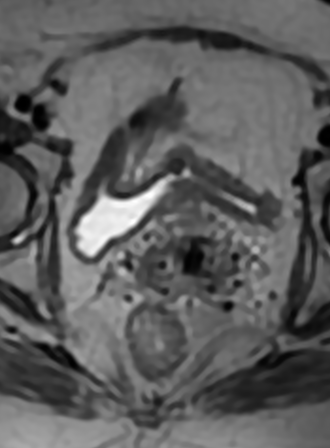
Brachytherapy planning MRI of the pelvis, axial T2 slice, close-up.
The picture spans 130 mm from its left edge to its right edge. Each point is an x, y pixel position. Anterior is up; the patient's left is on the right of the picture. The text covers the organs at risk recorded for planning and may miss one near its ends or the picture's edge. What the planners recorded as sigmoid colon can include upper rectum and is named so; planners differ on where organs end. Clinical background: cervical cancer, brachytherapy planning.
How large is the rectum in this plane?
The rectum measures 2.2 x 3.0 cm (width x depth).
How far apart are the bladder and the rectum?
A gap of 24 mm separates the urinary bladder from the rectum on this image.
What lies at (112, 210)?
Urinary bladder.
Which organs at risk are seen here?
This slice includes the urinary bladder and the rectum.
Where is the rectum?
(155, 333).